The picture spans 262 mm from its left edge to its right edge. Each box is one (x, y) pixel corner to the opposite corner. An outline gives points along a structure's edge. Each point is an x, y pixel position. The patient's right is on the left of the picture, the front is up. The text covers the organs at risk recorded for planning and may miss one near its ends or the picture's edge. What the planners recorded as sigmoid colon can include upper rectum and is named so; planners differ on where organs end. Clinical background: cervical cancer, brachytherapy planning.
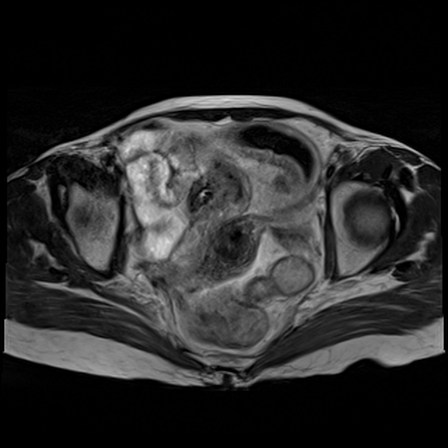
Pelvic MRI for brachytherapy planning, axial T2 slice, full field of view.
This image is taken about 2 cm cranial to the center of the femoral heads. The urinary bladder measures 15 x 17 mm (width x depth). The upper rectum/sigmoid is seen across the midline.
Urinary bladder: box (186, 181) to (210, 209).
The upper rectum/sigmoid lies at outline 280,255 307,261 314,268 314,276 293,291 275,290 255,301 268,315 268,329 261,339 238,346 191,336 182,321 185,305 213,290 240,289 268,275.
The left femoral head lies at box (349, 199) to (387, 236).